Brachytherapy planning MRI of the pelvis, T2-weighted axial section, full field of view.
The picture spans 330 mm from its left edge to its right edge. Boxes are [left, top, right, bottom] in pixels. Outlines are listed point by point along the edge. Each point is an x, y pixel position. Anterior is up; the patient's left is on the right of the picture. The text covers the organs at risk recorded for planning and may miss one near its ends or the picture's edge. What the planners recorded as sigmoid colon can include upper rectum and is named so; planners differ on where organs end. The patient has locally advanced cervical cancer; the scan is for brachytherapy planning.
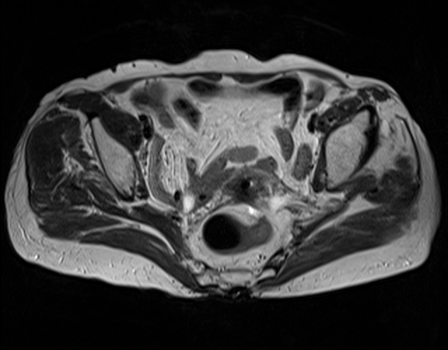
The slice passes about 3 cm cranial to the center of the femoral heads. The rectum measures 5.2 x 4.1 cm (width x depth).
The rectum is seen at outline 233,203 241,203 262,213 269,221 269,234 261,245 245,254 221,258 202,244 200,228 213,213.